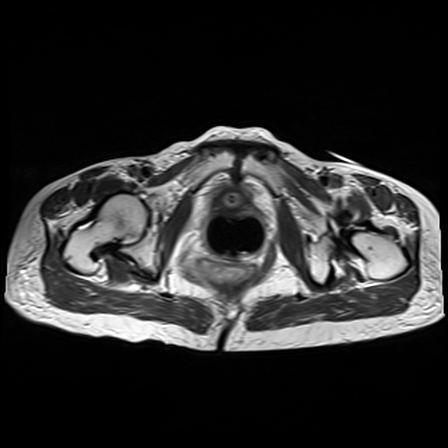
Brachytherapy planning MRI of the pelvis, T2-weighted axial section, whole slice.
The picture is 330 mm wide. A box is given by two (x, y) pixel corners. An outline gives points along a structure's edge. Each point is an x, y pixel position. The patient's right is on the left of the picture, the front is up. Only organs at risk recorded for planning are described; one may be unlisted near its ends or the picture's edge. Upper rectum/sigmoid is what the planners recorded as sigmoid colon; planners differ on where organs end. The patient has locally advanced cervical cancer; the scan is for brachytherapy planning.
The slice passes about 2 cm caudal to the center of the femoral heads. The rectum measures 42 x 24 mm (width x depth).
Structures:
- Rectum: outline (202, 261) (209, 261) (217, 265) (226, 266) (252, 266) (255, 269) (255, 277) (247, 286) (237, 291) (226, 291) (219, 287) (199, 268) (199, 263)